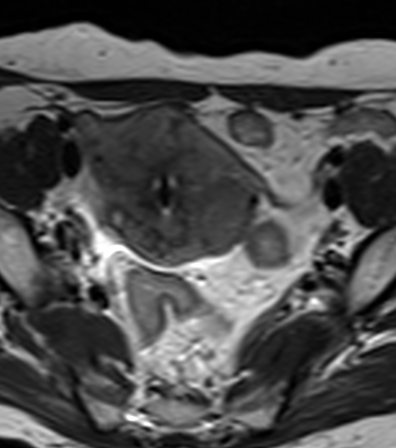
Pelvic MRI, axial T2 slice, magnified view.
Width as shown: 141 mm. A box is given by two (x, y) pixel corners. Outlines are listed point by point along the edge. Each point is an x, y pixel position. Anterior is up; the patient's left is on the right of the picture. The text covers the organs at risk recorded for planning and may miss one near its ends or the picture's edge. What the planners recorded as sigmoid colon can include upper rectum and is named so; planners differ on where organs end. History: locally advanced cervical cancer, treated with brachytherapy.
Organs at risk on this image: the upper rectum/sigmoid colon. The upper rectum/sigmoid colon is seen to the patient's right of the midline.
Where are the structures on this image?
The upper rectum/sigmoid colon lies at box (128, 268)-(196, 333).